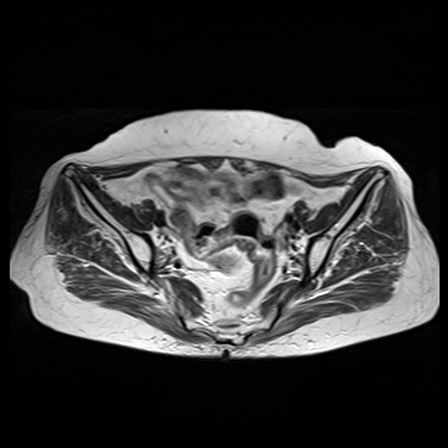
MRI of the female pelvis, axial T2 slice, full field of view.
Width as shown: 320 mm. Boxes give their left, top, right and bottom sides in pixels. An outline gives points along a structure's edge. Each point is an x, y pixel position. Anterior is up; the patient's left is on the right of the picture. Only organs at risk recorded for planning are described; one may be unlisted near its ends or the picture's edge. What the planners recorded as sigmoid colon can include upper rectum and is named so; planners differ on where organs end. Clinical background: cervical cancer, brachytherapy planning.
This image is taken about 5 cm cranial to the center of the femoral heads. This slice includes the upper rectum/sigmoid colon. The upper rectum/sigmoid colon lies across the midline.
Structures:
- Upper rectum/sigmoid colon: box left=171, top=210, right=276, bottom=307